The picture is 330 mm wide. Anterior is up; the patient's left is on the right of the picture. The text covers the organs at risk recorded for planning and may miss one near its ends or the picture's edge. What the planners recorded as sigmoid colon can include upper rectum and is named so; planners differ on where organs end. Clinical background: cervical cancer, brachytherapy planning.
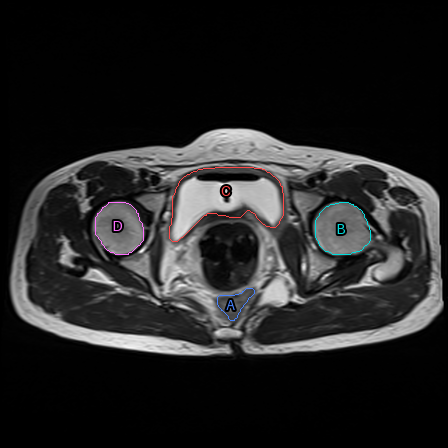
Pelvic MRI for brachytherapy planning, T2-weighted axial section, with lettered outlines.
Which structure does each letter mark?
A: rectum
B: left femoral head
C: bladder
D: right femoral head
Level: near the center of the femoral heads. The bladder is 85 x 56 mm in width and depth on this image. A gap of 47 mm separates the bladder from the rectum on this image.